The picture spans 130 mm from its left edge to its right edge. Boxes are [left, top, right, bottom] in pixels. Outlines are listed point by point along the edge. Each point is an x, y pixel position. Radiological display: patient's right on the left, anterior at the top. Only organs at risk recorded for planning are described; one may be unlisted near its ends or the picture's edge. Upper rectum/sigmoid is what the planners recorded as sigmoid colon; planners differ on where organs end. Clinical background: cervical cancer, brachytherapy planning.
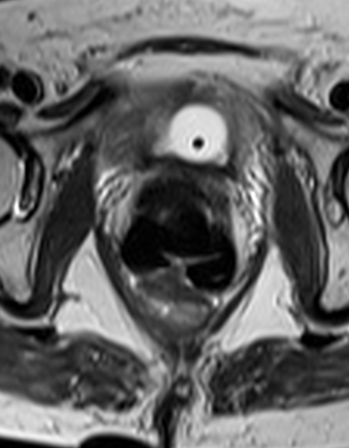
Brachytherapy planning MRI of the pelvis, T2-weighted axial section, magnified view.
Organs at risk on this image: the urinary bladder and the rectum.
On this image:
- Urinary bladder: box [134, 84, 241, 170]
- Rectum: box [137, 283, 210, 328]